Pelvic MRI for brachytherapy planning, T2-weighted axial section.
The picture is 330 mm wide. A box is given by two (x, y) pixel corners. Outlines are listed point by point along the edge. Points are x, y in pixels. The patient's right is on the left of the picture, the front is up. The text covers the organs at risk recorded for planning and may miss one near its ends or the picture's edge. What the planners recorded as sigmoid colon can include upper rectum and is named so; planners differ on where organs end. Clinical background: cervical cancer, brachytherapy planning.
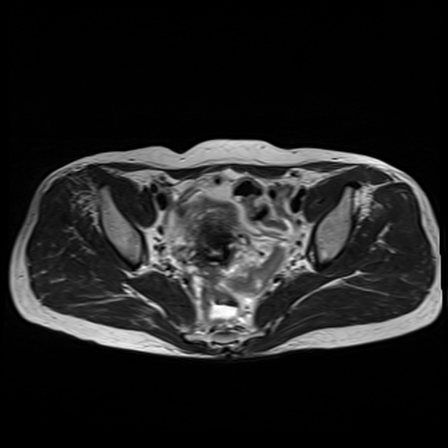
Level: about 3.5 cm above the center of the femoral heads. Organs at risk on this slice: the bladder and the upper rectum/sigmoid. The bladder measures 5 x 7 mm (width x depth). The upper rectum/sigmoid is seen across the midline.
[{"name": "bladder", "at": "box (214, 175)-(220, 184)"}, {"name": "upper rectum/sigmoid", "at": "outline (273, 247) (282, 248) (283, 256) (259, 293) (249, 297) (245, 293) (224, 284) (223, 286) (238, 300) (238, 314) (228, 321) (214, 321) (207, 317) (203, 308) (203, 297) (210, 276) (213, 273) (219, 273) (228, 279) (241, 277) (258, 265) (262, 265)"}]